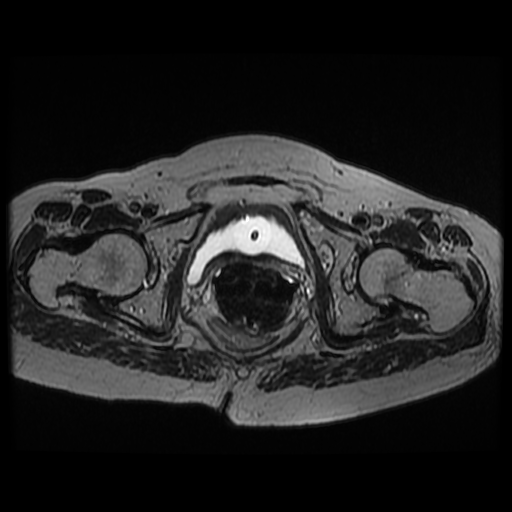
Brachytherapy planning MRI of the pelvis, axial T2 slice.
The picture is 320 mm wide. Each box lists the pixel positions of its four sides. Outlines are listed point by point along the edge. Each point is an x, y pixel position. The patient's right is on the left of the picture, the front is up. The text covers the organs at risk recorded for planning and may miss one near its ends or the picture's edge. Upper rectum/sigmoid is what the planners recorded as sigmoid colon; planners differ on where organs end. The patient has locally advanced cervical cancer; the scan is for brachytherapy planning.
This image is taken about 1.5 cm caudal to the center of the femoral heads. The rectum is 4.1 x 2.1 cm in width and depth here.
Urinary bladder: box left=185, top=203, right=307, bottom=285.
The rectum lies at outline (213, 318) (219, 319) (225, 325) (241, 335) (269, 335) (272, 337) (273, 342) (268, 347) (262, 347) (251, 351) (235, 351) (222, 341) (212, 330) (209, 322).